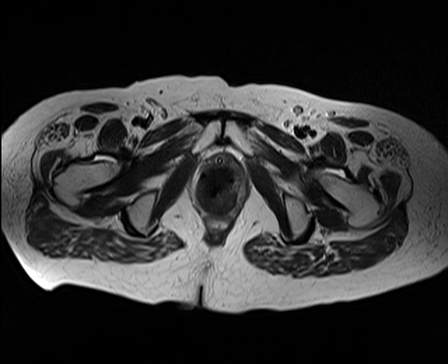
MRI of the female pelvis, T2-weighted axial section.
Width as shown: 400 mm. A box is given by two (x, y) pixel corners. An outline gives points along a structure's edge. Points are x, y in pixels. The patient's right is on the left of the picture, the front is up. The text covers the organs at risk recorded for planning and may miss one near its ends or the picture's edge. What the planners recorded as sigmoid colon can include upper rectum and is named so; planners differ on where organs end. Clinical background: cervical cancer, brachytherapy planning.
Level: about 2.5 cm caudal to the center of the femoral heads. The rectum is 24 x 12 mm in width and depth here.
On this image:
- Rectum: box (206, 217)-(231, 230)